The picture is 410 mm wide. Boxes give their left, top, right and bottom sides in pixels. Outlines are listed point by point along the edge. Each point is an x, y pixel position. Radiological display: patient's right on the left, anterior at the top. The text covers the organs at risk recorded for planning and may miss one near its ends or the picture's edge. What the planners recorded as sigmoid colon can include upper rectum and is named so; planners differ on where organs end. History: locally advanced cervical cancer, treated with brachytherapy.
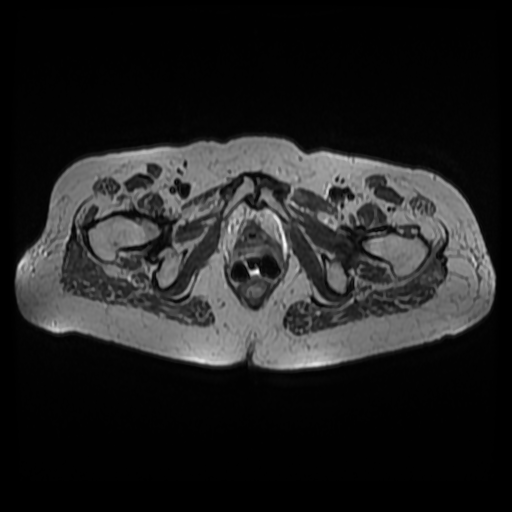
MRI of the female pelvis, axial T2-weighted image, full field of view.
This image is taken about 2 cm caudal to the center of the femoral heads. This slice includes the rectum. The rectum is 23 x 16 mm in width and depth here.
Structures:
- Rectum: outline (251, 281) (256, 281) (257, 282) (263, 281) (268, 284) (269, 290) (267, 294) (262, 299) (260, 300) (253, 300) (243, 296) (241, 292) (242, 286) (244, 284)